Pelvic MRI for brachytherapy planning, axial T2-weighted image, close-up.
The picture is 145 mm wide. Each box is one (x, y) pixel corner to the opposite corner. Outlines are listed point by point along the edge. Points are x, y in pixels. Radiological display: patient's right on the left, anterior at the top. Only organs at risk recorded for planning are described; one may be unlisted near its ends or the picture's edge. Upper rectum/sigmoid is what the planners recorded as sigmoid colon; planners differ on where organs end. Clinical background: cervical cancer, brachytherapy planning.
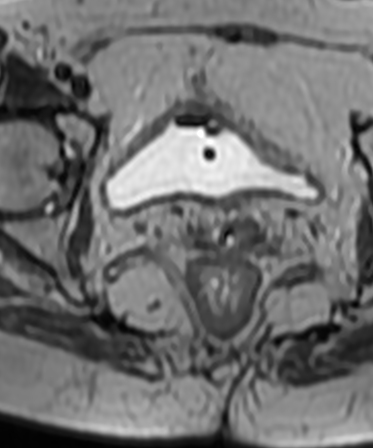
The bladder and the rectum lie 23 mm apart at their closest.
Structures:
- Bladder: outline 175,99 227,103 270,153 317,182 317,196 243,194 231,200 177,200 136,212 108,210 101,202 105,167
- Rectum: outline 194,260 250,260 258,264 260,280 237,332 219,334 204,322 188,285 188,266